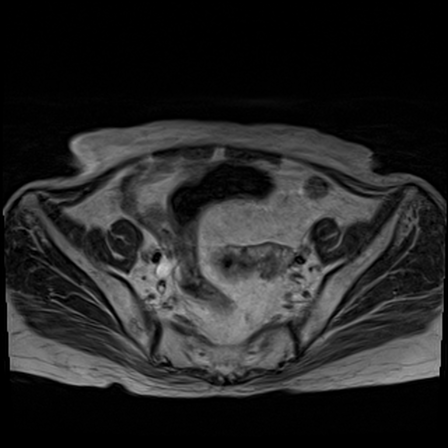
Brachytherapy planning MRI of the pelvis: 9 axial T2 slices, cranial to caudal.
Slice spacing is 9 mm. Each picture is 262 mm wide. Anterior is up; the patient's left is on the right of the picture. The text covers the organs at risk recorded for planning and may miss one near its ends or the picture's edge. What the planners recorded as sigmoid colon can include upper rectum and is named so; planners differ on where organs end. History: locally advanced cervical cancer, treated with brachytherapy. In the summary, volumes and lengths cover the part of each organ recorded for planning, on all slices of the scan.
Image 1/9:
The slice passes about 5 cm cranial to the center of the femoral heads. Organs at risk on this slice: the upper rectum/sigmoid colon. The upper rectum/sigmoid colon lies across the midline.
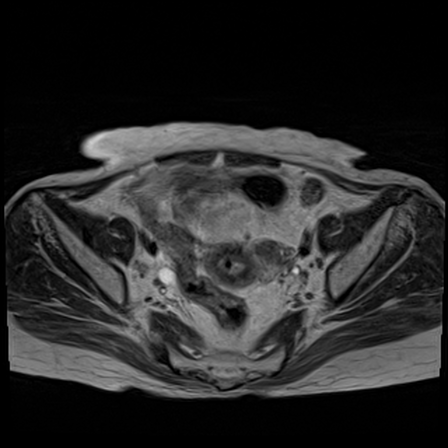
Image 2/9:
Level: about 4 cm cranial to the center of the femoral heads. Organs at risk on this slice: the upper rectum/sigmoid colon. The upper rectum/sigmoid colon lies across the midline.
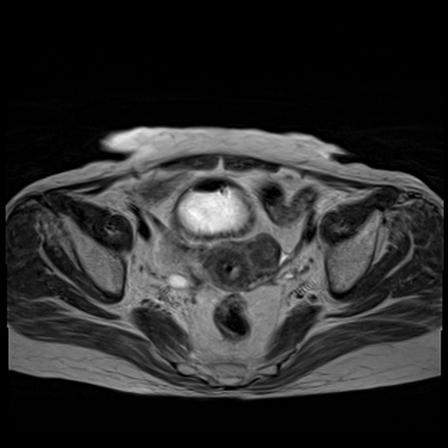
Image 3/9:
This image is taken about 3.5 cm cranial to the center of the femoral heads. Organs at risk on this slice: the urinary bladder and the rectum.
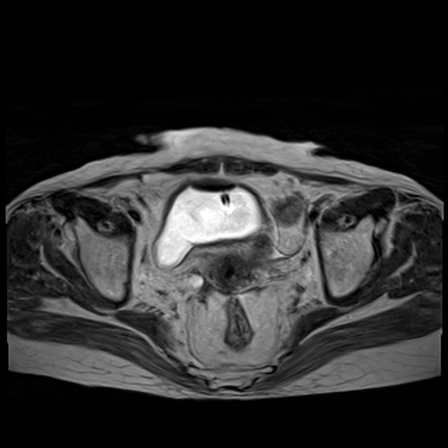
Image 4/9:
Level: about 2.5 cm above the center of the femoral heads. Organs at risk on this slice: the urinary bladder and the rectum.
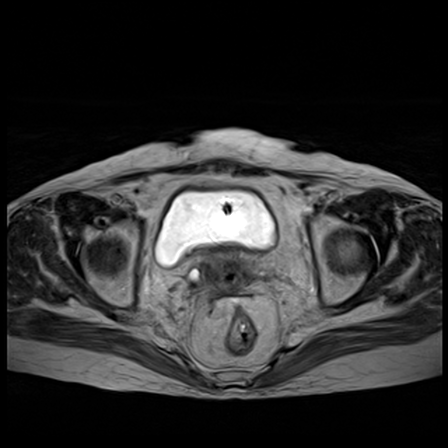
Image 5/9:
Level: about 1.5 cm above the center of the femoral heads. Organs at risk on this image: the urinary bladder, the rectum and both femoral heads. The rectum is 19 x 28 mm in width and depth here. The urinary bladder and the rectum lie 35 mm apart at their closest.
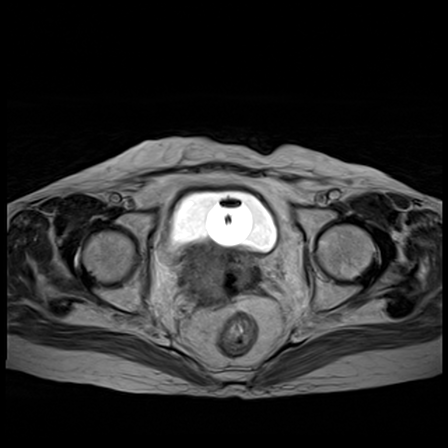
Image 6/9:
The slice passes about 0.5 cm cranial to the center of the femoral heads. This slice includes the urinary bladder, the rectum and both femoral heads. The rectum is 25 x 26 mm in width and depth here.
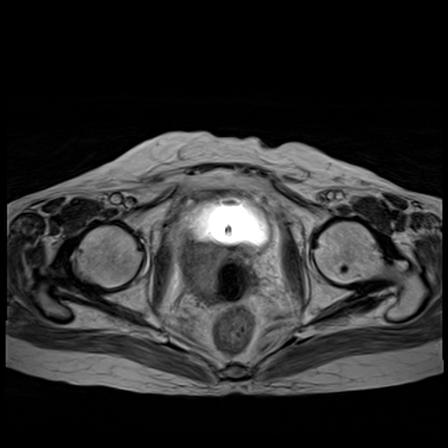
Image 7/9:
The slice passes near the center of the femoral heads. Organs at risk on this image: the urinary bladder, the rectum and the right femoral head. The rectum measures 25 x 29 mm (width x depth). The urinary bladder and the rectum lie 32 mm apart at their closest.
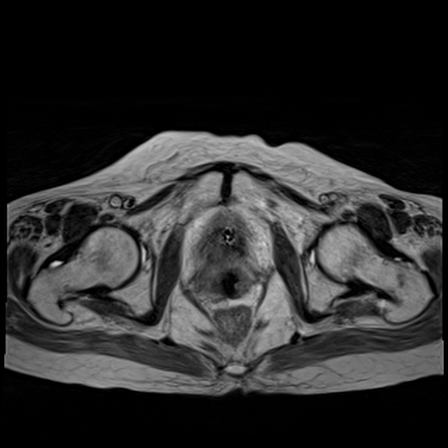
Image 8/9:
This image is taken about 1 cm below the center of the femoral heads. This slice includes the rectum. The rectum measures 21 x 21 mm (width x depth).
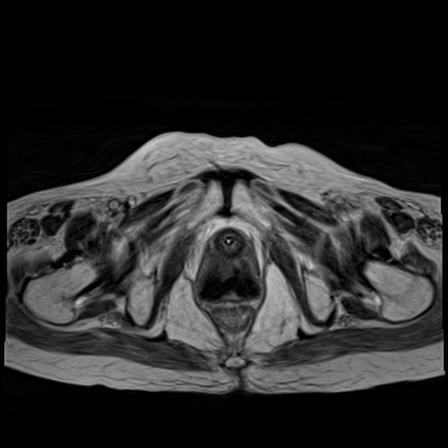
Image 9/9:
The slice passes about 2 cm caudal to the center of the femoral heads. Organs at risk on this image: the rectum.
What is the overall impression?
The urinary bladder takes up about 87 mL and is 5.1 cm tall as recorded. Rectum, recorded part: about 26 mL over 6.3 cm. Upper rectum/sigmoid colon, recorded part: about 43 mL over 1.8 cm in height. The rectum is deepest on image 4 (30 mm front to back). The femoral heads are widest near image 6.